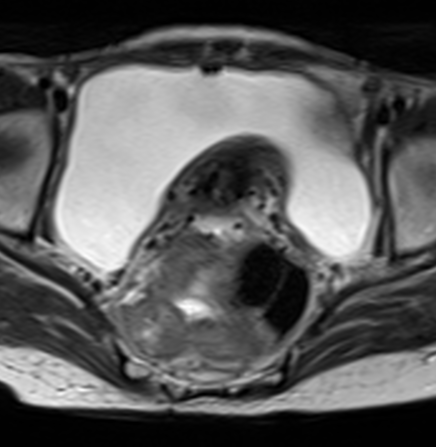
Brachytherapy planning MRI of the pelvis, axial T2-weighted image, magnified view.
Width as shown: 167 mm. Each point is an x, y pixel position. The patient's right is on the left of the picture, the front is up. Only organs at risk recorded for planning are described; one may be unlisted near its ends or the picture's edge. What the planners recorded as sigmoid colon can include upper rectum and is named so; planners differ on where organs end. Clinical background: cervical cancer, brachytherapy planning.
Organs at risk on this image: the bladder and the rectum. The bladder is 124 x 81 mm in width and depth on this image.
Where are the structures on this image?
The bladder lies at (137, 127).
The rectum lies at (253, 301).